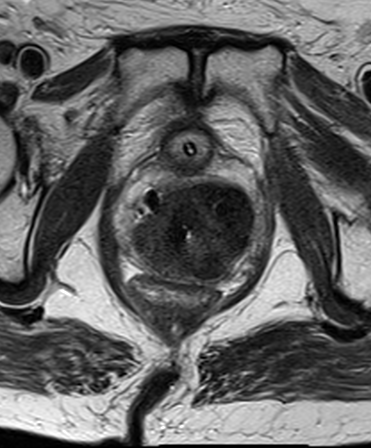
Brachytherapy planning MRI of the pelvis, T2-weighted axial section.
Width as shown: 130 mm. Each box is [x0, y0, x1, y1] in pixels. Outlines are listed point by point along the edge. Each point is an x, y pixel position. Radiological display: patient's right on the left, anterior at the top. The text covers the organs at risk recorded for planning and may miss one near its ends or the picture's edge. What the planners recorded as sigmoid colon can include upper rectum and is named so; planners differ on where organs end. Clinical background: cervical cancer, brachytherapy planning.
Organs at risk on this slice: the rectum. The rectum measures 32 x 12 mm (width x depth).
Rectum: box [125, 273, 217, 308].